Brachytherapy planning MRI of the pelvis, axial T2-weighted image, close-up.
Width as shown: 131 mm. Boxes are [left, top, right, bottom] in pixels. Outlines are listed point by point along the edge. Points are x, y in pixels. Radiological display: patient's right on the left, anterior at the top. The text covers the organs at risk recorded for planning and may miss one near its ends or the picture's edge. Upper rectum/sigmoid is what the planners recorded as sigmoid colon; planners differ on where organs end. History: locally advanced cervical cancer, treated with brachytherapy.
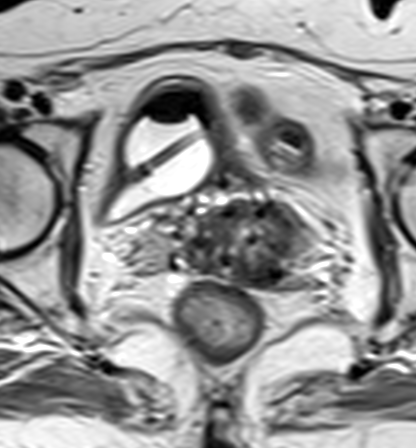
This slice includes the bladder and the rectum. The bladder is 54 x 48 mm in width and depth on this image. The bladder and the rectum lie 28 mm apart at their closest.
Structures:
- Bladder: box [92, 76, 262, 227]
- Rectum: box [177, 282, 262, 363]